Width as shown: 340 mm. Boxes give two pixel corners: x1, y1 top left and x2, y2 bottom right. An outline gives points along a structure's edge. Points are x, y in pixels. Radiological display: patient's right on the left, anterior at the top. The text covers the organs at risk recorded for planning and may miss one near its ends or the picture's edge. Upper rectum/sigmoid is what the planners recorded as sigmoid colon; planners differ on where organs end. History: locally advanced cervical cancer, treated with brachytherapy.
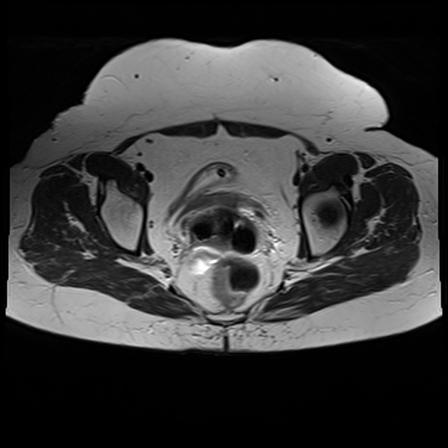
Pelvic MRI, T2-weighted axial section, full field of view.
The slice passes about 2.5 cm cranial to the center of the femoral heads. The rectum measures 3.6 x 4.0 cm (width x depth).
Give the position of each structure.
The urinary bladder is seen at outline 213,161 221,161 233,165 235,168 235,177 228,182 209,186 203,193 242,193 256,200 266,209 268,214 265,217 254,210 228,205 214,205 196,210 189,210 181,206 172,213 167,210 167,206 181,193 192,178.
The rectum lies at outline 227,256 241,256 259,269 258,283 233,308 224,305 213,287 213,272.